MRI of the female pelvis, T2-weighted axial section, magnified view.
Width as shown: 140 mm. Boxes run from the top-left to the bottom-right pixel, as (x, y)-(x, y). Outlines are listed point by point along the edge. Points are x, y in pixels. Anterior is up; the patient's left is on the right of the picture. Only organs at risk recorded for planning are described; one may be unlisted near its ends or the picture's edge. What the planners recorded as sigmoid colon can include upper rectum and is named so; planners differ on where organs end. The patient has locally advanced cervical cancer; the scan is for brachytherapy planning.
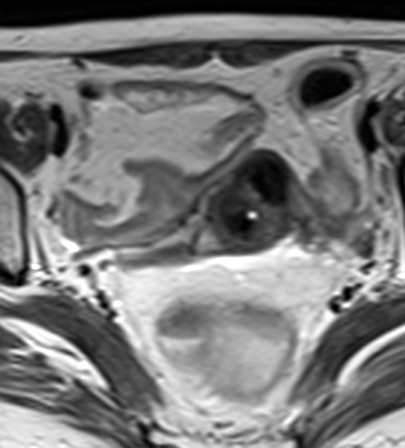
Organs at risk on this slice: the rectum. The rectum is 49 x 34 mm in width and depth here.
Positions:
- Rectum: outline (171, 302) (267, 305) (287, 314) (293, 338) (267, 389) (252, 398) (228, 398) (186, 380) (153, 335) (156, 314)